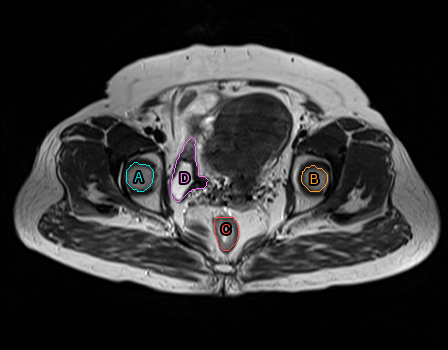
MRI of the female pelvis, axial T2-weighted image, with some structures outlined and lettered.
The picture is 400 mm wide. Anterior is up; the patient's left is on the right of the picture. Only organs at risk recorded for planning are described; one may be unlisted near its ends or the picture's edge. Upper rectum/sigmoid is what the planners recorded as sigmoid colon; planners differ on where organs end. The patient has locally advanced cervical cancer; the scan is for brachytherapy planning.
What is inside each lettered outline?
A: right femoral head
B: left femoral head
C: rectum
D: urinary bladder
The slice passes about 1 cm cranial to the center of the femoral heads. The urinary bladder is 34 x 58 mm in width and depth on this image.